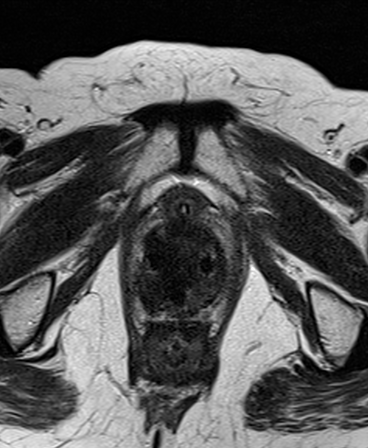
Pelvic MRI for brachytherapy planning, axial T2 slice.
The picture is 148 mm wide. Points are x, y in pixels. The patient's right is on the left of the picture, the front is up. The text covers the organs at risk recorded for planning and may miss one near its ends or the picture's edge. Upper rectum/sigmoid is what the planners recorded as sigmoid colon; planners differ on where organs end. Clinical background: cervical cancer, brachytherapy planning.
The rectum measures 26 x 24 mm (width x depth).
The rectum is seen at (168, 345).